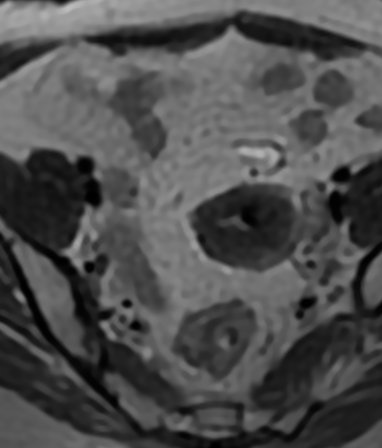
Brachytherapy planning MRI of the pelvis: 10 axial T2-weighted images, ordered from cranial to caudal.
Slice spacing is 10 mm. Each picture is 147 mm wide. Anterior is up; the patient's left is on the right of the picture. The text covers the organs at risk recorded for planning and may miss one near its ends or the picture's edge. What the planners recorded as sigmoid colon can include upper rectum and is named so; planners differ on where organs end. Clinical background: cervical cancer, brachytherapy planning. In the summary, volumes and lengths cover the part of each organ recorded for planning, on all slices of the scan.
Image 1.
Organs at risk on this slice: the upper rectum/sigmoid.
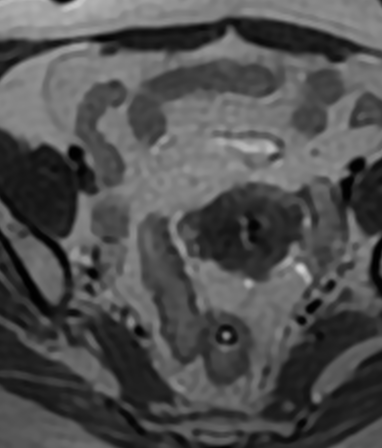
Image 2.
Organs at risk on this slice: the upper rectum/sigmoid.
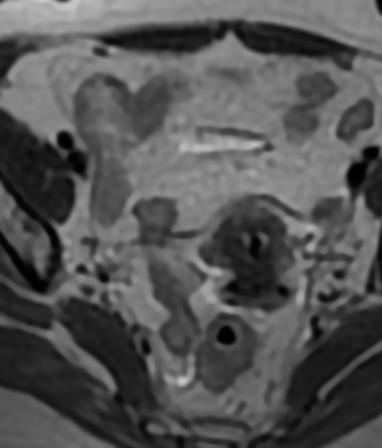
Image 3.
Organs at risk on this image: the upper rectum/sigmoid. The upper rectum/sigmoid is seen across the midline.
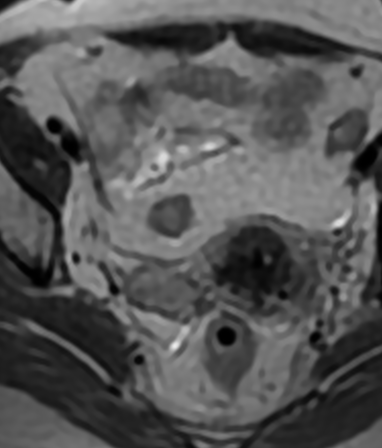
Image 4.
This slice includes the rectum.
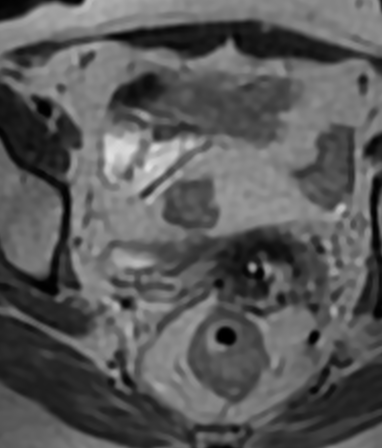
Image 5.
Organs at risk on this image: the bladder and the rectum. The bladder is 4.3 x 1.4 cm in width and depth on this image. The rectum measures 3.0 x 3.6 cm (width x depth). The bladder and the rectum lie 20 mm apart at their closest.
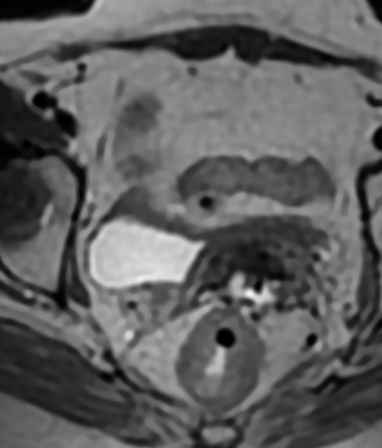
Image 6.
Organs at risk on this slice: the bladder and the rectum. The rectum measures 3.4 x 3.9 cm (width x depth).
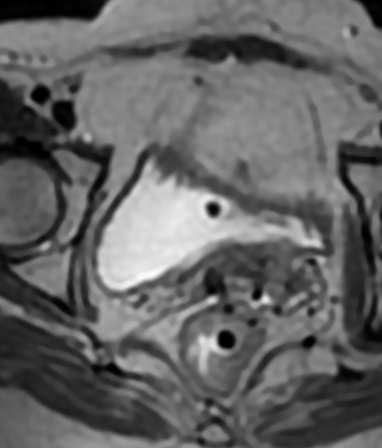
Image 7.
Organs at risk on this slice: the bladder and the rectum. The bladder measures 9.2 x 6.0 cm (width x depth).
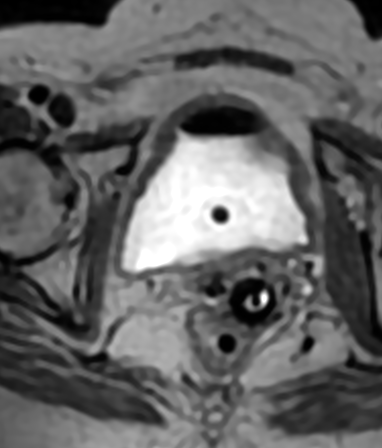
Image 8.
This slice includes the bladder and the rectum. The bladder and the rectum lie 13 mm apart at their closest.
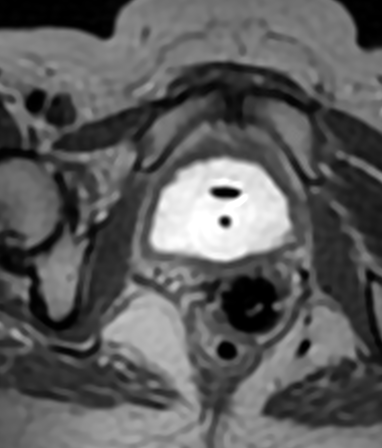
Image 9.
Organs at risk on this image: the bladder and the rectum. The bladder is 6.3 x 4.9 cm in width and depth on this image.
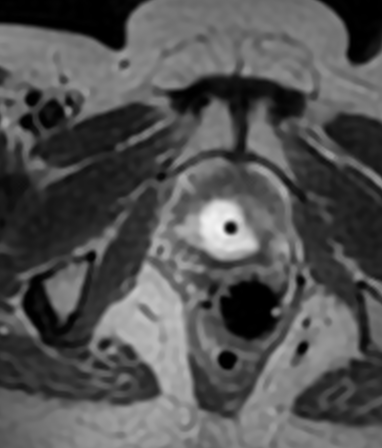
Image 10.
Organs at risk on this slice: the bladder.
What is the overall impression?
The bladder takes up about 120 mL and is 6.0 cm tall as recorded. Rectum, recorded part: about 40 mL over 6.5 cm. Upper rectum/sigmoid, recorded part: about 29 mL over 2.5 cm in height. The rectum is deepest on image 6 (39 mm front to back).